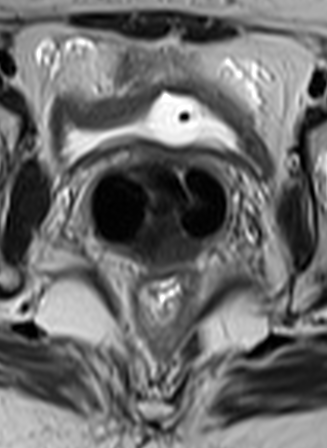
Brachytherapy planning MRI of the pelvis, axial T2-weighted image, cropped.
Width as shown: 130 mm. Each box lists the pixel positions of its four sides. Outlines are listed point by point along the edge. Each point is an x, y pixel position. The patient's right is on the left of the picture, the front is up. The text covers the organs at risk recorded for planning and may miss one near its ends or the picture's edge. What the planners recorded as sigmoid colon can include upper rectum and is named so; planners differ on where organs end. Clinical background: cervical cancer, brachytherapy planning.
The bladder measures 8.9 x 5.2 cm (width x depth). The rectum measures 2.4 x 3.4 cm (width x depth). The bladder and the rectum lie 47 mm apart at their closest.
[{"name": "bladder", "at": "outline (127, 48) (187, 51) (253, 121) (272, 171) (256, 177) (203, 146) (177, 149) (143, 140) (102, 146) (67, 168) (51, 140) (55, 102) (61, 96) (105, 99) (114, 89) (118, 58)"}, {"name": "rectum", "at": "outline (149, 272) (184, 272) (190, 278) (190, 313) (162, 354) (146, 338) (133, 307) (133, 288)"}]